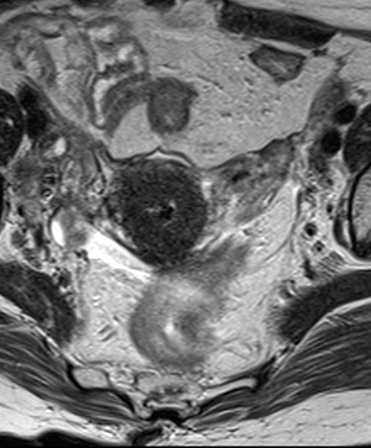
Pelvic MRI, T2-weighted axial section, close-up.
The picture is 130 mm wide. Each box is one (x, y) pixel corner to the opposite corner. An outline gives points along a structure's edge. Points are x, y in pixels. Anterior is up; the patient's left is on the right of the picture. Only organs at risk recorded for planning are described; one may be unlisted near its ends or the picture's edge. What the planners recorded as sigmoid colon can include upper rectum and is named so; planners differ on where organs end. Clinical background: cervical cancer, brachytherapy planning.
The upper rectum/sigmoid is seen across the midline.
Upper rectum/sigmoid: box (130, 241) to (245, 367).